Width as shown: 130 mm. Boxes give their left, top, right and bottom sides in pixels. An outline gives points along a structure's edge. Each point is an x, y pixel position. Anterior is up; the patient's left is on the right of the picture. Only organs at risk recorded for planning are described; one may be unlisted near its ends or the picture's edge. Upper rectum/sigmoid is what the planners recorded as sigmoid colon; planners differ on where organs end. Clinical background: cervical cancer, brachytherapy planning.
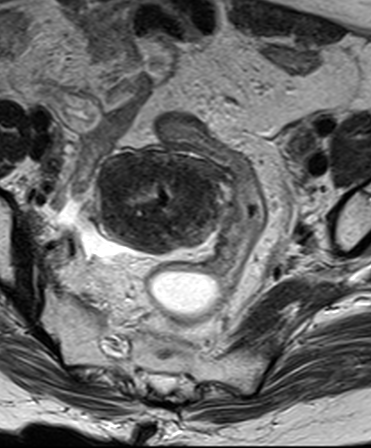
Pelvic MRI for brachytherapy planning, T2-weighted axial section, cropped.
The upper rectum/sigmoid colon lies across the midline.
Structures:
- Upper rectum/sigmoid colon: outline (163, 113) (200, 120) (225, 147) (245, 157) (265, 202) (261, 232) (229, 297) (215, 313) (199, 320) (182, 320) (159, 306) (149, 291) (149, 275) (168, 257) (213, 261) (218, 256) (238, 184) (215, 156) (165, 143) (156, 129) (156, 120)